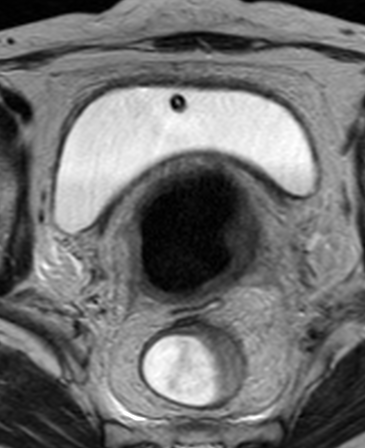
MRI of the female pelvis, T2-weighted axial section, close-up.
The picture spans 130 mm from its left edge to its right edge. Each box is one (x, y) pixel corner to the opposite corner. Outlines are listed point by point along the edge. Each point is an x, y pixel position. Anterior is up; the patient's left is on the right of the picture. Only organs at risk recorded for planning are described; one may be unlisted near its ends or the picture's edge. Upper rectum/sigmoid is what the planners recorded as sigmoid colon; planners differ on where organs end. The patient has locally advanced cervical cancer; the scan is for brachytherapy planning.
The bladder is 9.5 x 5.5 cm in width and depth on this image. A gap of 46 mm separates the bladder from the rectum on this image.
The bladder lies at box (52, 77) to (317, 232).
The rectum lies at box (138, 316) to (245, 403).